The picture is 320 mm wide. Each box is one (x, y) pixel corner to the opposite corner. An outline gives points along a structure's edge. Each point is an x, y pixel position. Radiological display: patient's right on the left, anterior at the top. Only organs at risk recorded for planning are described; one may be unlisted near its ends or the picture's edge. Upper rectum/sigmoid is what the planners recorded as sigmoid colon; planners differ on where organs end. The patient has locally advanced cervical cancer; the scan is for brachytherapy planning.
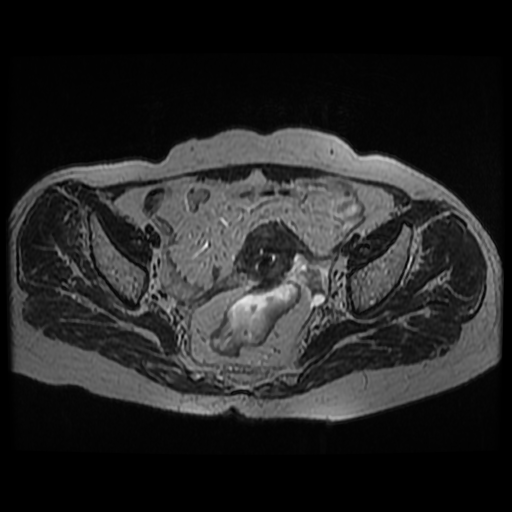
Brachytherapy planning MRI of the pelvis, axial T2-weighted image, whole slice.
The slice passes about 4 cm above the center of the femoral heads. The upper rectum/sigmoid is seen across the midline.
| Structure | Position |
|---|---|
| upper rectum/sigmoid | outline 284,281 294,282 300,289 300,295 296,302 279,317 262,342 257,345 251,343 243,345 234,356 224,355 212,348 212,334 221,324 229,307 238,298 |